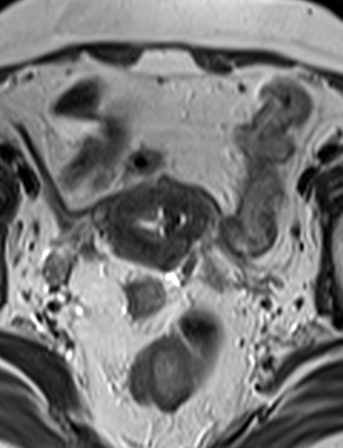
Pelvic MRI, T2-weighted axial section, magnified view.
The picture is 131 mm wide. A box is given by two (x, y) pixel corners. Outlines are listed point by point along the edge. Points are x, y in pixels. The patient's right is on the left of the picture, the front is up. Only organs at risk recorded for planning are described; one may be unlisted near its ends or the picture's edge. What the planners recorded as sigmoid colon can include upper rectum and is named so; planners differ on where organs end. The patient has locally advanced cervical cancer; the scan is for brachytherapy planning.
Organs at risk on this image: the urinary bladder and the rectum. The urinary bladder is 1.3 x 1.1 cm in width and depth on this image. The rectum measures 3.4 x 3.8 cm (width x depth).
[{"name": "urinary bladder", "at": "outline (138, 147) (153, 150) (158, 156) (158, 164) (153, 170) (138, 173) (127, 164) (127, 158)"}, {"name": "rectum", "at": "outline (198, 313) (204, 313) (218, 330) (218, 344) (198, 385) (176, 410) (167, 410) (153, 399) (138, 399) (133, 393) (133, 373) (138, 359) (156, 342) (173, 333) (187, 316)"}]